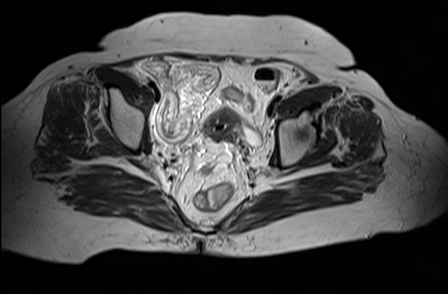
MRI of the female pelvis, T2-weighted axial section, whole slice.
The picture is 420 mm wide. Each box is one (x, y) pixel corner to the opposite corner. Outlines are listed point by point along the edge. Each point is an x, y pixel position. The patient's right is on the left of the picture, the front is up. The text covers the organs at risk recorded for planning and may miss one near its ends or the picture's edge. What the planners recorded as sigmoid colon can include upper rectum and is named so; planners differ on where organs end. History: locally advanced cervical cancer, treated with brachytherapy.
Level: about 3 cm cranial to the center of the femoral heads. Organs at risk on this slice: the urinary bladder and the rectum. The rectum measures 3.9 x 2.6 cm (width x depth).
The urinary bladder is seen at box (242, 123) to (261, 147).
The rectum is seen at box (192, 183) to (233, 210).